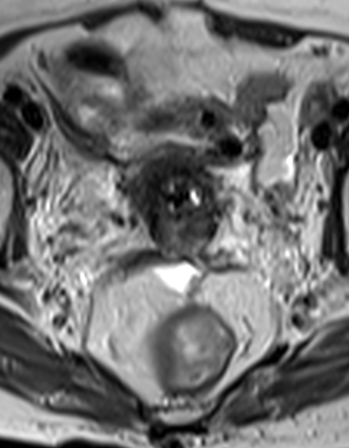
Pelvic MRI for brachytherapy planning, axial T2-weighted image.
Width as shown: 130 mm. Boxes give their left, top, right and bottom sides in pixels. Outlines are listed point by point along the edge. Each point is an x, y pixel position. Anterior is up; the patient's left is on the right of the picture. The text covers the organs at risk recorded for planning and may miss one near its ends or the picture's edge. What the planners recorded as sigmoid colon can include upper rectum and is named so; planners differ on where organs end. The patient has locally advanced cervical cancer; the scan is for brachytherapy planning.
This slice includes the bladder and the rectum.
Bladder: box left=134, top=71, right=288, bottom=160.
Rectum: box left=149, top=304, right=238, bottom=393.